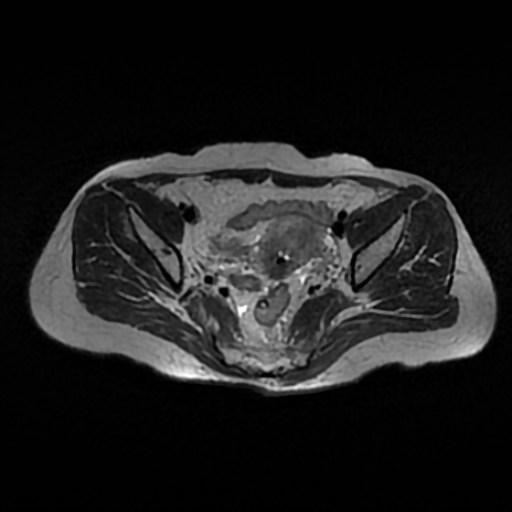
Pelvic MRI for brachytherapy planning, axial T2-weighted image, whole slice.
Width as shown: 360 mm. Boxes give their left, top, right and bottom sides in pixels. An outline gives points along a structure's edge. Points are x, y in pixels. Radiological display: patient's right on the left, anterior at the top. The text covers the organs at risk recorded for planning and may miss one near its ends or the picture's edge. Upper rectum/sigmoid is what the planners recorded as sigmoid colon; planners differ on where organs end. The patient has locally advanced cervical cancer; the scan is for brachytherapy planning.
Level: about 4.5 cm cranial to the center of the femoral heads. This slice cuts the upper rectum/sigmoid in two places.
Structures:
- Upper rectum/sigmoid (part 1): outline (232, 272) (248, 274) (260, 279) (259, 290) (250, 291) (238, 288) (229, 279) (229, 275)
- Upper rectum/sigmoid (part 2): outline (282, 283) (287, 284) (289, 291) (289, 300) (285, 308) (270, 324) (258, 323) (254, 317) (254, 310) (258, 302) (266, 297) (272, 288)